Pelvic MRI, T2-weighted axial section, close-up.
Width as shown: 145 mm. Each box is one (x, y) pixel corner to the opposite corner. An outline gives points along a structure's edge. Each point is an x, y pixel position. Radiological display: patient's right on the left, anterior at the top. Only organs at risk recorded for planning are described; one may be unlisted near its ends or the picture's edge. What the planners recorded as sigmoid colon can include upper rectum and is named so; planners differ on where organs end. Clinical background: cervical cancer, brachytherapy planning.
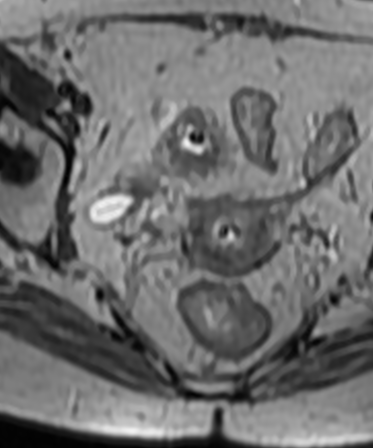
The urinary bladder is 52 x 46 mm in width and depth on this image. The rectum is 37 x 30 mm in width and depth here.
Urinary bladder: outline 190,105 202,105 221,128 221,157 217,165 212,169 165,175 120,217 110,223 95,223 89,217 91,202 110,190 126,169 140,163.
Rectum: outline 200,280 241,285 252,293 270,317 258,344 241,354 225,354 198,340 177,305 177,293.